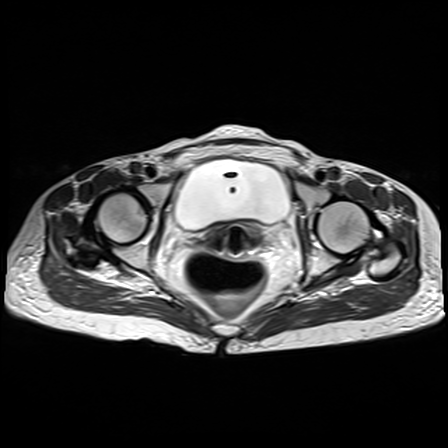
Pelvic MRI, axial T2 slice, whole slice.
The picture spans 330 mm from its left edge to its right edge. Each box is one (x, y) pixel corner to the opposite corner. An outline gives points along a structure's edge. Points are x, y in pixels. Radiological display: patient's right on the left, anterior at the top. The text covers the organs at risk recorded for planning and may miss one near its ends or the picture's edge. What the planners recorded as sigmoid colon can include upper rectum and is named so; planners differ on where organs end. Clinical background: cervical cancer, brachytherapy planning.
The slice passes near the center of the femoral heads. The urinary bladder measures 8.8 x 5.6 cm (width x depth). The rectum measures 6.3 x 4.7 cm (width x depth).
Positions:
- Urinary bladder: box (171, 155) to (289, 230)
- Rectum: box (185, 253) to (269, 317)
- Right femoral head: box (99, 190) to (149, 243)
- Left femoral head: box (319, 202) to (369, 252)